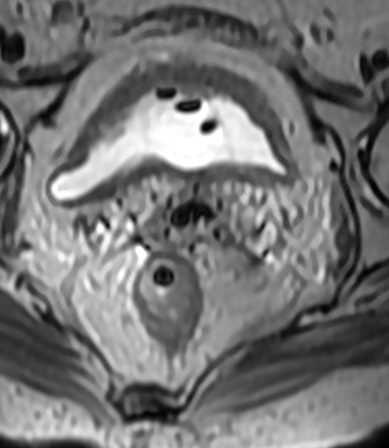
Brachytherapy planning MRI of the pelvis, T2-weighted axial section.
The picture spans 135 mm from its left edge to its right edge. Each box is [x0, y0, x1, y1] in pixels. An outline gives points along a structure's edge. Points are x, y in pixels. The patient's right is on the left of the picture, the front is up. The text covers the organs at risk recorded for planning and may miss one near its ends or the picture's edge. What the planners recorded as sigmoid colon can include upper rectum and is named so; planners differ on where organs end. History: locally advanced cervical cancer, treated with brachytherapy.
This slice includes the bladder and the rectum. The bladder is 8.7 x 5.2 cm in width and depth on this image. The rectum measures 2.2 x 3.5 cm (width x depth). A gap of 26 mm separates the bladder from the rectum on this image.
[{"name": "bladder", "at": "box [46, 56, 297, 205]"}, {"name": "rectum", "at": "box [135, 252, 199, 351]"}]